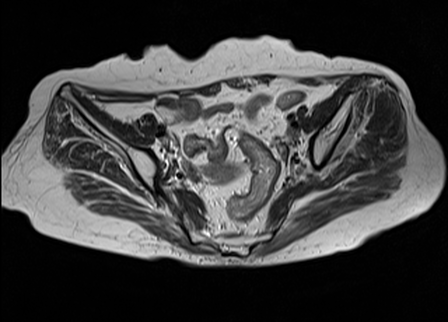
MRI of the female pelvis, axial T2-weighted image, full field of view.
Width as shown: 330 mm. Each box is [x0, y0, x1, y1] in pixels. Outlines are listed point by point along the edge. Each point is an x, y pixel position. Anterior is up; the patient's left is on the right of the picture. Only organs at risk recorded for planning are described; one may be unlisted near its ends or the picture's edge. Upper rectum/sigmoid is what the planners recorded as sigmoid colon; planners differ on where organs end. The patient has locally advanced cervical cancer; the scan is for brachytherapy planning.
This image is taken about 4 cm cranial to the center of the femoral heads.
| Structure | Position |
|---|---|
| upper rectum/sigmoid colon | outline 244,130 258,137 270,151 277,161 279,174 263,203 247,221 238,221 226,213 226,203 234,195 247,195 252,186 252,174 240,149 |